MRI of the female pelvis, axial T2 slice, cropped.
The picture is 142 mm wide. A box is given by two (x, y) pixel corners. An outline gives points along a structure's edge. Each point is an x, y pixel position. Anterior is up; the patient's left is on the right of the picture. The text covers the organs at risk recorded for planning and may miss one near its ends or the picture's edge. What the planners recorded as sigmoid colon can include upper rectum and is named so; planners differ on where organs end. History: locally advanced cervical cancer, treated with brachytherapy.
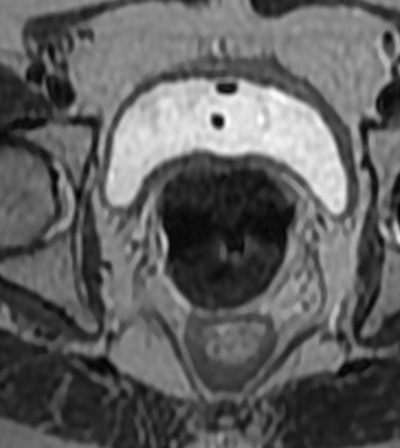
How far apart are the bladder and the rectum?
The bladder and the rectum lie 44 mm apart at their closest.
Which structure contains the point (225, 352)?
Rectum.
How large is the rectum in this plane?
The rectum measures 33 x 27 mm (width x depth).
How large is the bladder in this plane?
The bladder is 90 x 57 mm in width and depth on this image.
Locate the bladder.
Outline (201, 56) (275, 60) (332, 110) (357, 172) (357, 198) (346, 214) (335, 214) (288, 165) (271, 157) (192, 157) (154, 174) (128, 209) (106, 201) (106, 132) (113, 119) (152, 78).